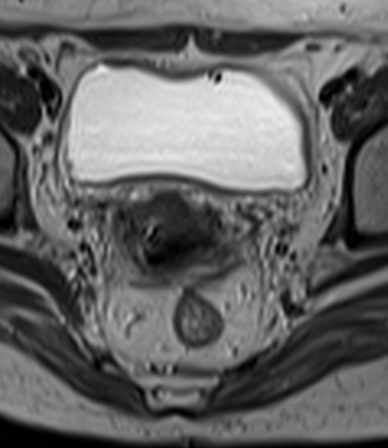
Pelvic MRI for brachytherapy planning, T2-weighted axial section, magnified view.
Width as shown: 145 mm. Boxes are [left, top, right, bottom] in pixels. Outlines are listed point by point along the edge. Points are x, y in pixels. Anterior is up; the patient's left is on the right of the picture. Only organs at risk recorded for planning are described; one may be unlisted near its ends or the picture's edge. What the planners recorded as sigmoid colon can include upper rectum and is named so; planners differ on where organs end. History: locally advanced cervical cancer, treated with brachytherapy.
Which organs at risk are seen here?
Organs at risk on this image: the urinary bladder and the rectum.
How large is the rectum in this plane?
The rectum is 1.8 x 2.2 cm in width and depth here.
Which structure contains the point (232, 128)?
Urinary bladder.
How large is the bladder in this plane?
The urinary bladder is 9.6 x 5.1 cm in width and depth on this image.
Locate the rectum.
Outline 190,291 196,291 219,317 216,336 209,343 196,346 190,346 174,330 177,320 174,307.